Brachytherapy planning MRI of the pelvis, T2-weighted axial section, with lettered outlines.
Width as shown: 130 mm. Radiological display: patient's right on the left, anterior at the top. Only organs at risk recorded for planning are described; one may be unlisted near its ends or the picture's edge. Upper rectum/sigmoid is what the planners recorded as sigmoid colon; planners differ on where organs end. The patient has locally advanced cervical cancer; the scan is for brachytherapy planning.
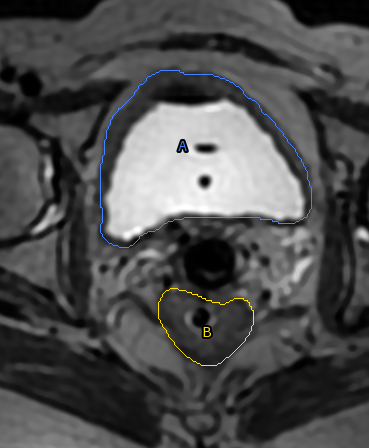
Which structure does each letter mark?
A: urinary bladder
B: rectum
The urinary bladder and the rectum lie 20 mm apart at their closest.